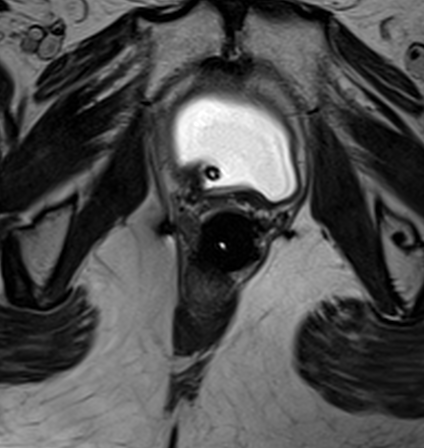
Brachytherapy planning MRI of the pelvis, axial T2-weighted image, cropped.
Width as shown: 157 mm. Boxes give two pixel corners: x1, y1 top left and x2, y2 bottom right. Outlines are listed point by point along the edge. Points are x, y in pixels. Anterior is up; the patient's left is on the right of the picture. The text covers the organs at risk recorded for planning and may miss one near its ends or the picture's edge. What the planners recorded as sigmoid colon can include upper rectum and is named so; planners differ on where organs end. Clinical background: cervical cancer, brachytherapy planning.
Organs at risk on this image: the bladder. The bladder measures 48 x 43 mm (width x depth).
[{"name": "bladder", "at": "box x1=168 y1=86 x2=297 y2=202"}]